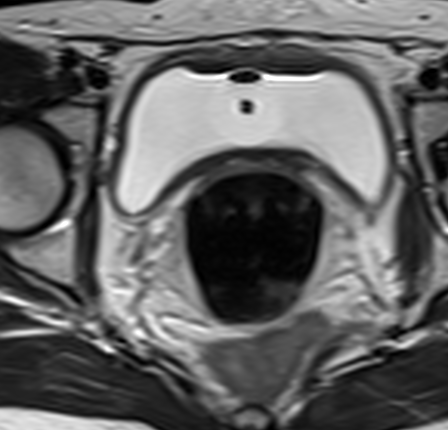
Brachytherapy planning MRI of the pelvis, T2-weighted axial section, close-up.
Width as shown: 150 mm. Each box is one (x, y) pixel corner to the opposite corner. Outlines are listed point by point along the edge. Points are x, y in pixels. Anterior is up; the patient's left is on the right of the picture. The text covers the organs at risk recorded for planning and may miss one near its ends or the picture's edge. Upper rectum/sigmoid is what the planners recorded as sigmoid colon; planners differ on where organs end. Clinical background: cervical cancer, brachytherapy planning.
Organs at risk on this slice: the urinary bladder and the rectum. The urinary bladder is 94 x 57 mm in width and depth on this image. The rectum is 40 x 29 mm in width and depth here. A gap of 40 mm separates the urinary bladder from the rectum on this image.
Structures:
- Urinary bladder: outline 251,44 319,50 347,60 372,81 390,137 384,196 359,202 310,152 239,146 193,165 143,208 118,211 112,149 140,75 171,54
- Rectum: outline 304,316 322,316 325,329 276,400 239,393 208,356 208,347 223,338 264,338